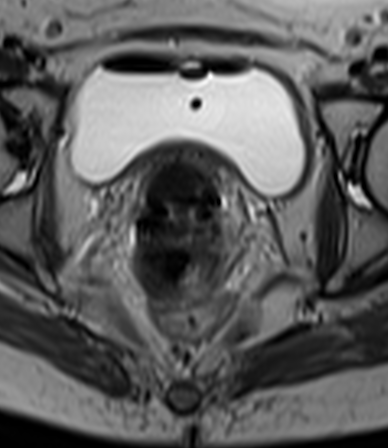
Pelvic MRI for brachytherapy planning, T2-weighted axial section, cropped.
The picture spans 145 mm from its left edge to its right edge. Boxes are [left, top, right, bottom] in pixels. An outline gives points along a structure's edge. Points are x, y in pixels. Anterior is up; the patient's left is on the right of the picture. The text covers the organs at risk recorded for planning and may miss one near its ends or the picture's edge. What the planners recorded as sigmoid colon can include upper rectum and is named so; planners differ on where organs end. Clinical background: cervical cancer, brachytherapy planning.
Organs at risk on this image: the bladder and the rectum. The rectum measures 29 x 17 mm (width x depth).
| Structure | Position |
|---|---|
| bladder | outline 115,53 180,53 271,66 297,86 307,112 307,177 291,190 265,193 203,141 151,148 102,180 76,177 69,170 73,99 86,76 |
| rectum | outline 213,294 226,294 232,301 232,310 203,336 170,333 157,320 157,310 167,301 200,301 |